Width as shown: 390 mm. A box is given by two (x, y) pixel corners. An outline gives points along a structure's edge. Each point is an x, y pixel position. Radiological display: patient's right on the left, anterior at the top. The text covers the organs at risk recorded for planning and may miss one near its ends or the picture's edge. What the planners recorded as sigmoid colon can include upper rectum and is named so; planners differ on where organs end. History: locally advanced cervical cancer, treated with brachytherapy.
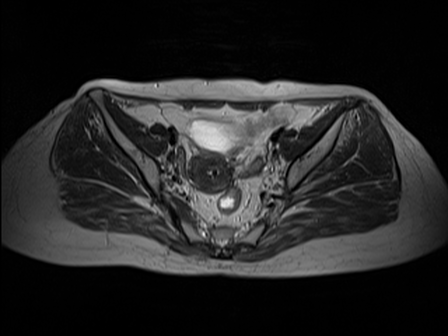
MRI of the female pelvis, axial T2 slice, whole slice.
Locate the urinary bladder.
Outline (195, 119) (213, 119) (220, 122) (227, 130) (228, 139) (234, 143) (234, 146) (227, 151) (213, 151) (196, 144) (188, 136) (188, 125).
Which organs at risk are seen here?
This slice includes the urinary bladder and the rectum.
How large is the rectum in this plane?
The rectum is 2.0 x 2.3 cm in width and depth here.
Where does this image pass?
The slice passes about 5.5 cm above the center of the femoral heads.
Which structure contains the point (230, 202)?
Rectum.